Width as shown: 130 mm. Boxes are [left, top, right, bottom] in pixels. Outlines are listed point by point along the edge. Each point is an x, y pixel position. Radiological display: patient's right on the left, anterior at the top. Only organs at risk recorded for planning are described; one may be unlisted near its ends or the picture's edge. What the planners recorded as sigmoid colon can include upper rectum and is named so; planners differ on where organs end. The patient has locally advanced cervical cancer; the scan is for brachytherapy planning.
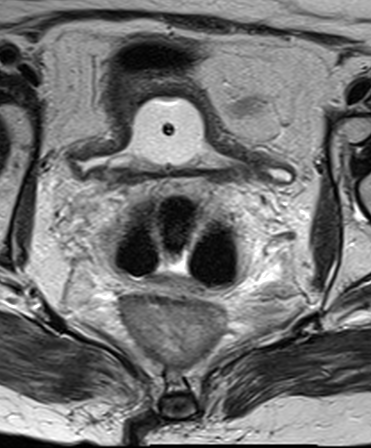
Pelvic MRI for brachytherapy planning, axial T2 slice, cropped.
This slice includes the urinary bladder and the rectum. The urinary bladder is 81 x 52 mm in width and depth on this image.
The urinary bladder occupies box [66, 32, 295, 181].
The rectum is seen at box [116, 291, 226, 365].